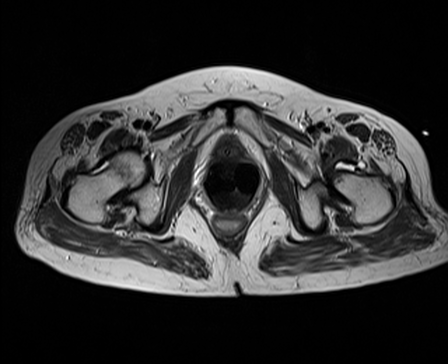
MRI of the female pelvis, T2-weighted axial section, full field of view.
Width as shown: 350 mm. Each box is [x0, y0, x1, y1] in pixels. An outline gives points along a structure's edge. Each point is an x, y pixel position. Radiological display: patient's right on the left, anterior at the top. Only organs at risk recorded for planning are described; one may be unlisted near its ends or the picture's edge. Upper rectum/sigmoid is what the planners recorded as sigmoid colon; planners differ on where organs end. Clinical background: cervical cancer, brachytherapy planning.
The slice passes about 2 cm caudal to the center of the femoral heads. The rectum measures 2.5 x 1.4 cm (width x depth).
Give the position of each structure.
The rectum lies at outline 216,216 224,216 230,219 241,217 244,223 233,233 224,233 214,224 213,219.